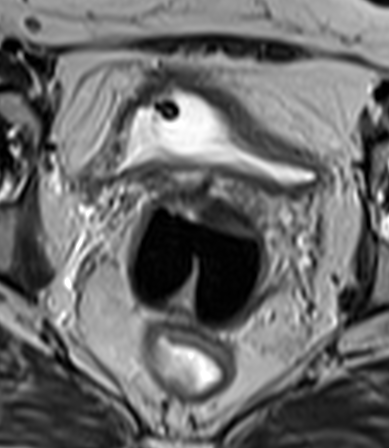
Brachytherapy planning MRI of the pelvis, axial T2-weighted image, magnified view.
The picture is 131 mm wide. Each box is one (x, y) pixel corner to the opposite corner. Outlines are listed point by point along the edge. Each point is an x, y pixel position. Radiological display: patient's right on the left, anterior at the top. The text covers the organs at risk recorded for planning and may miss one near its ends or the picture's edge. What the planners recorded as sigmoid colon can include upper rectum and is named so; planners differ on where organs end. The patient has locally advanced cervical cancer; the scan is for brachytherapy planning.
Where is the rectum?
Box (144, 323) to (229, 398).
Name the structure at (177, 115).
Bladder.
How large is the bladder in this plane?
The bladder measures 81 x 43 mm (width x depth).
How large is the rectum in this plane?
The rectum is 29 x 25 mm in width and depth here.
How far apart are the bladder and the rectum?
A gap of 49 mm separates the bladder from the rectum on this image.